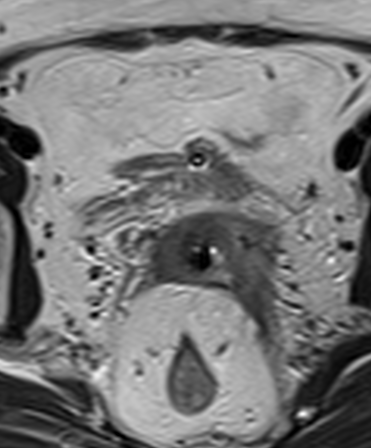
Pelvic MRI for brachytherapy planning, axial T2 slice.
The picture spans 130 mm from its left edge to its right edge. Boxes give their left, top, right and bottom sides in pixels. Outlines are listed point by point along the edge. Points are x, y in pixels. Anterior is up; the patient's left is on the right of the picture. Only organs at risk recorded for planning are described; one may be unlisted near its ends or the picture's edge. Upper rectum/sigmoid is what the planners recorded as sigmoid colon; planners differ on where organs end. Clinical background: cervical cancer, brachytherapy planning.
The rectum is 18 x 26 mm in width and depth here.
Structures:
- Urinary bladder: outline (192, 142) (207, 142) (248, 182) (248, 189) (232, 201) (220, 201) (210, 195) (182, 195) (132, 204) (117, 217) (95, 226) (85, 226) (79, 220) (92, 198) (126, 182) (123, 176) (117, 176) (110, 170) (117, 160) (132, 160) (145, 154) (179, 154)
- Rectum: outline (185, 338) (195, 345) (217, 388) (217, 395) (201, 410) (179, 410) (170, 398) (173, 357)